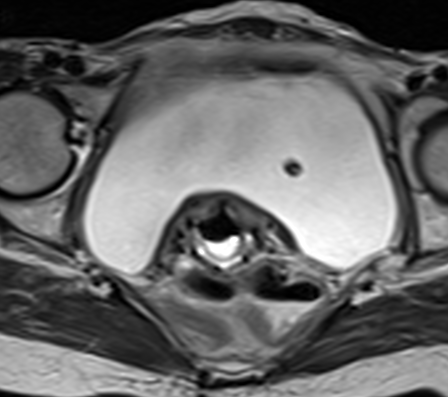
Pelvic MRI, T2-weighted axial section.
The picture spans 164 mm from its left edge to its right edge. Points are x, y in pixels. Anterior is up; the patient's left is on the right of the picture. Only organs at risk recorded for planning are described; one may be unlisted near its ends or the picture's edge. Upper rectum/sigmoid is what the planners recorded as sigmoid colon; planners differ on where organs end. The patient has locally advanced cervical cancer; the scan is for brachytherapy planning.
The urinary bladder is 118 x 74 mm in width and depth on this image. The upper rectum/sigmoid is seen across the midline. The upper rectum/sigmoid lies 6 mm from the urinary bladder.
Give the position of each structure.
Urinary bladder: (305, 149).
The upper rectum/sigmoid is seen at (260, 307).